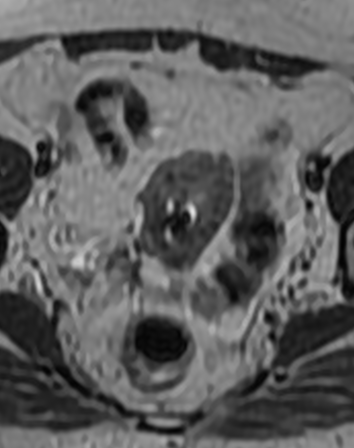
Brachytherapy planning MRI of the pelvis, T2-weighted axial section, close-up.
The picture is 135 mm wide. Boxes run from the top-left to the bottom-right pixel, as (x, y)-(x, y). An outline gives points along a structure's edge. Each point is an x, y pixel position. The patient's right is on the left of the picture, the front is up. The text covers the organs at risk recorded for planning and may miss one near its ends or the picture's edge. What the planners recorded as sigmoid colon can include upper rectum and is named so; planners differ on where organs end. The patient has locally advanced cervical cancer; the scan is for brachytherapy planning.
This slice includes the rectum. The rectum is 2.8 x 3.0 cm in width and depth here.
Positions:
- Rectum: box (123, 312)-(196, 389)